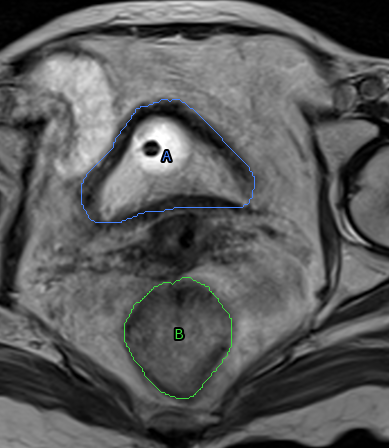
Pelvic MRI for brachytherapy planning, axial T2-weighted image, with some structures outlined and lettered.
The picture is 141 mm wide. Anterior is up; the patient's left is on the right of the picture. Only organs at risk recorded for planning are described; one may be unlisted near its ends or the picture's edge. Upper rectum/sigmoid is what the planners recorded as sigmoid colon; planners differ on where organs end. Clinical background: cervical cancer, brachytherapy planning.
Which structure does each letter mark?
A: bladder
B: rectum
The bladder measures 63 x 45 mm (width x depth). The rectum is 39 x 44 mm in width and depth here.